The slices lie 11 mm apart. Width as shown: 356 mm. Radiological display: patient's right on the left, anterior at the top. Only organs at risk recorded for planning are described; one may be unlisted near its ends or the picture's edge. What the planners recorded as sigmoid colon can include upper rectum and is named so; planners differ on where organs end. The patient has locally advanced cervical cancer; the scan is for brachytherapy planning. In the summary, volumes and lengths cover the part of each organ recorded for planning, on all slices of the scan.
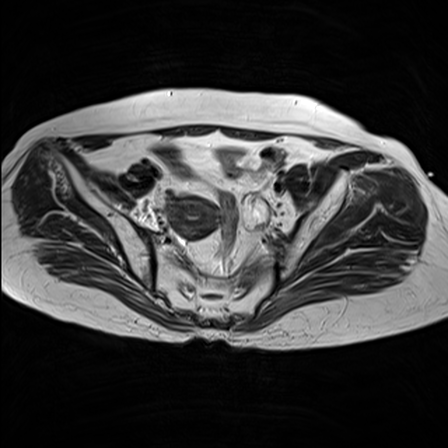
MRI of the female pelvis: 10 axial T2-weighted images, ordered from superior to inferior.
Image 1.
The slice passes about 4.5 cm cranial to the center of the femoral heads. This slice includes the upper rectum/sigmoid. The upper rectum/sigmoid is seen across the midline.
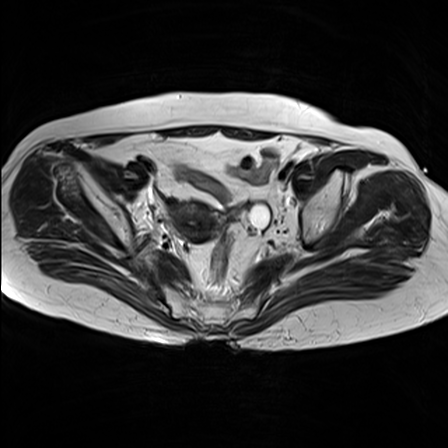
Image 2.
The slice passes about 3.5 cm above the center of the femoral heads. Organs at risk on this image: the upper rectum/sigmoid. The upper rectum/sigmoid is seen across the midline.
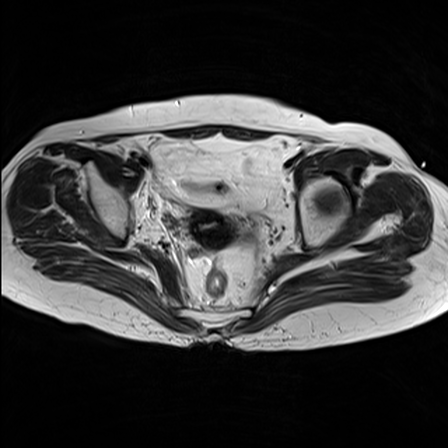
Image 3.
This image is taken about 2 cm above the center of the femoral heads. Organs at risk on this image: the bladder and the rectum. The bladder is 39 x 13 mm in width and depth on this image.
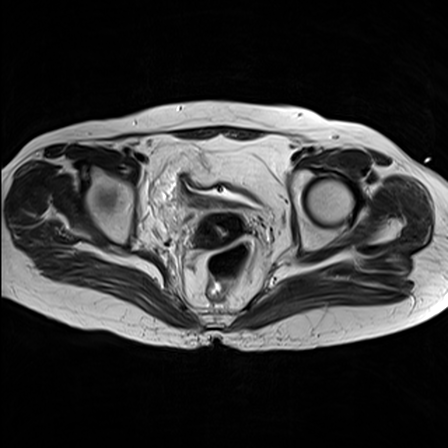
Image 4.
Level: about 1 cm cranial to the center of the femoral heads. Organs at risk on this slice: the bladder, the rectum and the left femoral head.
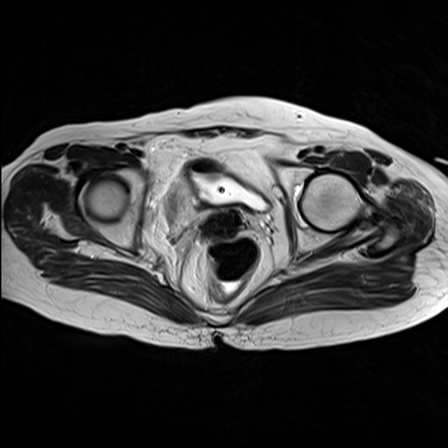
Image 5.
This image is taken near the widest part of the femoral heads. Organs at risk on this image: the bladder, the rectum and both femoral heads.
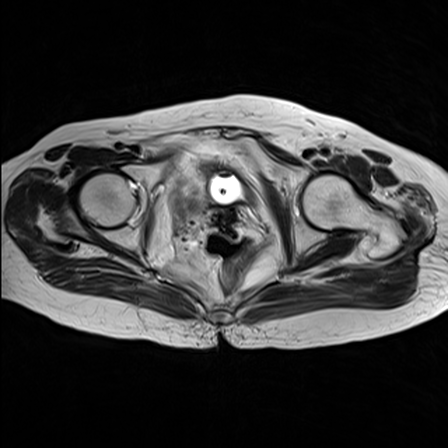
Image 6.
Level: about 1 cm below the center of the femoral heads. Organs at risk on this slice: the bladder, the rectum and the right femoral head.
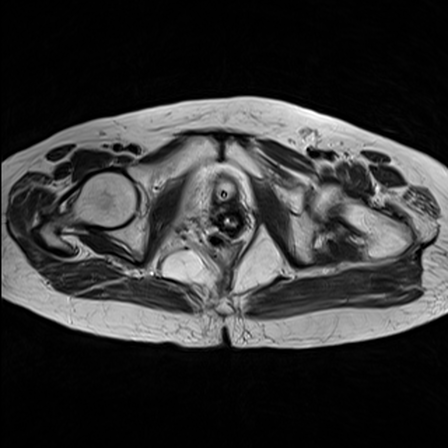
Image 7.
The slice passes about 2 cm caudal to the center of the femoral heads. Organs at risk on this slice: the bladder and the rectum.
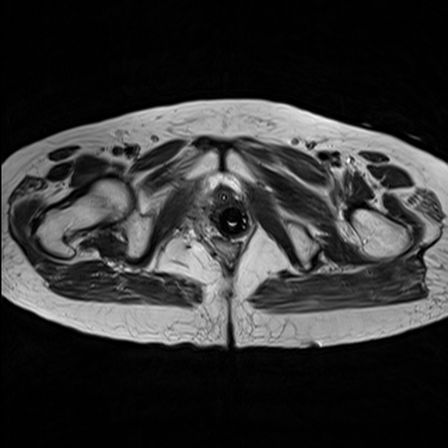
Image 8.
The slice passes about 3.5 cm below the center of the femoral heads. Organs at risk on this slice: the rectum.
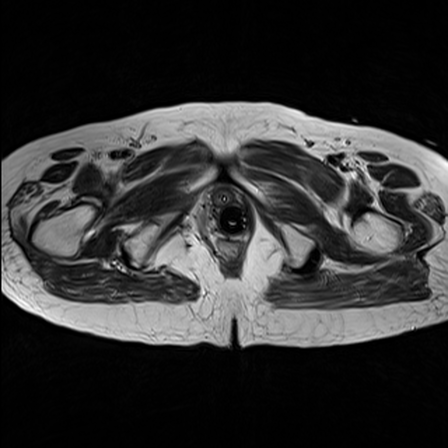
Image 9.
Level: about 4.5 cm below the center of the femoral heads. Organs at risk on this slice: the rectum.
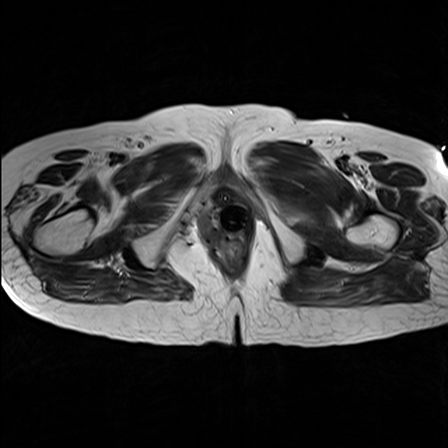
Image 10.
This image is taken about 5.5 cm below the center of the femoral heads. This slice includes the rectum.
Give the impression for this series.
The bladder takes up about 52 mL and is 5.0 cm tall as recorded. The recorded part of the rectum is 8.2 cm tall, about 64 mL. Upper rectum/sigmoid, recorded part: about 26 mL over 2.2 cm in height. The rectum is deepest on image 5 (53 mm front to back). The femoral heads are widest near image 5.